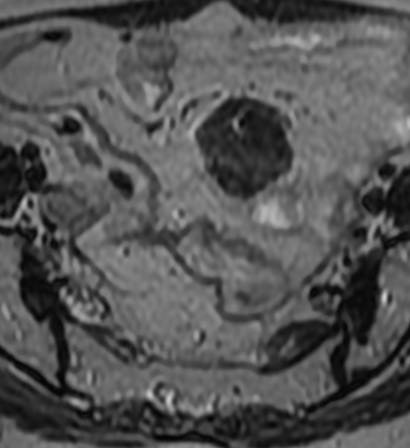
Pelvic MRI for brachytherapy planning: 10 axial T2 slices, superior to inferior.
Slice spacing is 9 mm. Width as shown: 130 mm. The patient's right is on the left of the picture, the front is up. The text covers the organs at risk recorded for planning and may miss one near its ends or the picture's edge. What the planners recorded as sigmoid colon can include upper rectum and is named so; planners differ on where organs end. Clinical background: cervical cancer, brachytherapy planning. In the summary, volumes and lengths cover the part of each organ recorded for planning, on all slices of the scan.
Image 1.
This slice includes the upper rectum/sigmoid. The upper rectum/sigmoid lies across the midline.
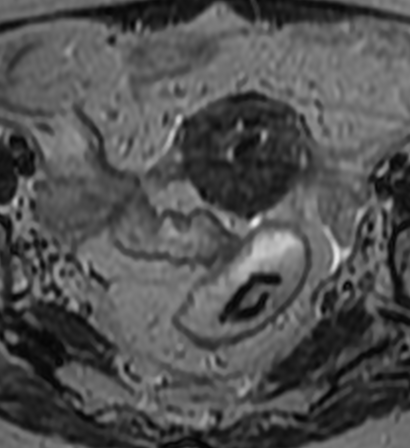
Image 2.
Organs at risk on this slice: the upper rectum/sigmoid.
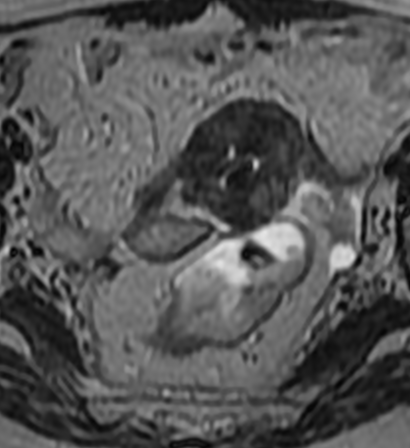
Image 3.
Organs at risk on this image: the upper rectum/sigmoid. The upper rectum/sigmoid lies across the midline.
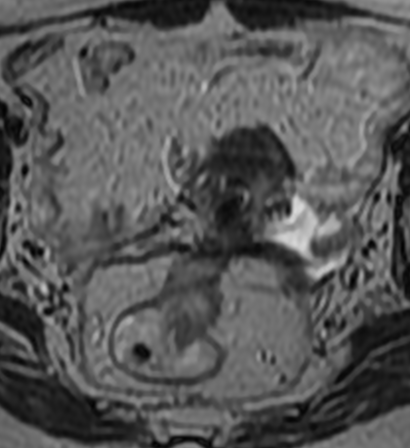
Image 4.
Organs at risk on this image: the upper rectum/sigmoid.
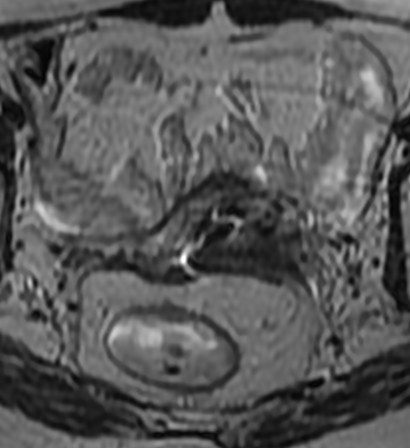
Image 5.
Organs at risk on this image: the rectum.
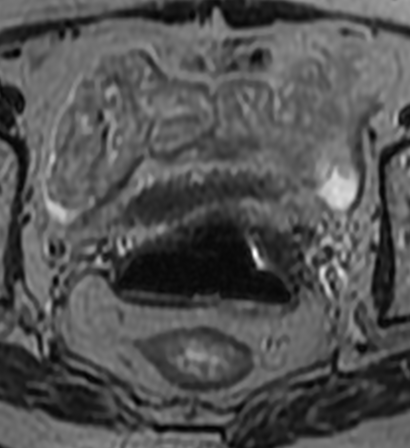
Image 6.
Organs at risk on this slice: the bladder and the rectum. A gap of 33 mm separates the bladder from the rectum on this image. The bladder appears as two separate parts on this slice.
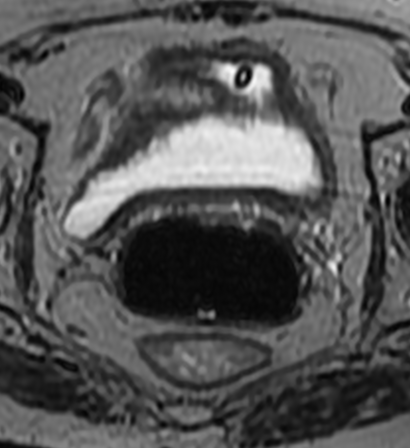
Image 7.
Organs at risk on this slice: the bladder and the rectum. The rectum is 4.1 x 1.8 cm in width and depth here. A gap of 36 mm separates the bladder from the rectum on this image.
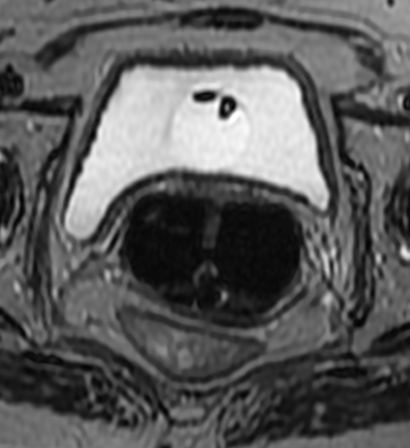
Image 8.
Organs at risk on this slice: the bladder and the rectum. The bladder is 8.6 x 5.9 cm in width and depth on this image. A gap of 24 mm separates the bladder from the rectum on this image.
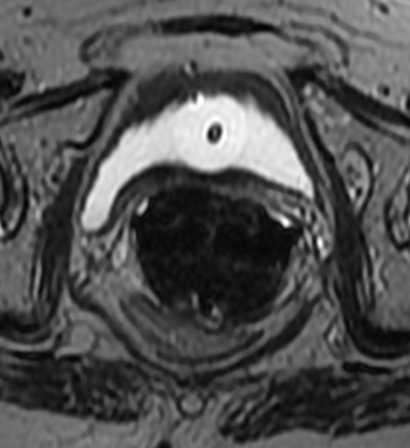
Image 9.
This slice includes the bladder and the rectum. The bladder is 7.7 x 5.2 cm in width and depth on this image. A gap of 23 mm separates the bladder from the rectum on this image.
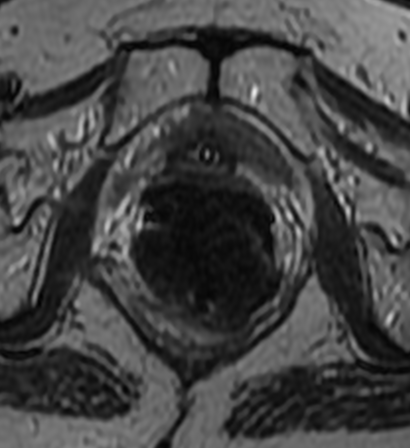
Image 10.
Organs at risk on this image: the bladder and the rectum. The bladder is 4.3 x 2.1 cm in width and depth on this image.
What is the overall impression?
Bladder, as recorded: about 89 mL, 4.0 cm tall. Rectum, recorded part: about 32 mL over 5.7 cm. Upper rectum/sigmoid, recorded part: about 35 mL over 3.3 cm in height. The rectum is deepest on image 5 (27 mm front to back).